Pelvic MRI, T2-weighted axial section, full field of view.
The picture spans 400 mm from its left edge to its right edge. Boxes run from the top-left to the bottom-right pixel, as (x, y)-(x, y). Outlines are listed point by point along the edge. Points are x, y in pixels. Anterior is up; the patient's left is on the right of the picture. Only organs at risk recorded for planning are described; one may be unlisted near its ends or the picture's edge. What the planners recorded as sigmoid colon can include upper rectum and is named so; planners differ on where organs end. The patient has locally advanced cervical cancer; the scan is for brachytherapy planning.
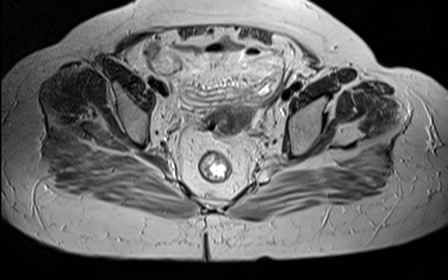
This image is taken about 2.5 cm above the center of the femoral heads. The rectum measures 29 x 30 mm (width x depth).
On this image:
- Rectum: outline (212, 150) (221, 154) (230, 167) (228, 177) (220, 182) (207, 181) (199, 171) (199, 163) (202, 157)